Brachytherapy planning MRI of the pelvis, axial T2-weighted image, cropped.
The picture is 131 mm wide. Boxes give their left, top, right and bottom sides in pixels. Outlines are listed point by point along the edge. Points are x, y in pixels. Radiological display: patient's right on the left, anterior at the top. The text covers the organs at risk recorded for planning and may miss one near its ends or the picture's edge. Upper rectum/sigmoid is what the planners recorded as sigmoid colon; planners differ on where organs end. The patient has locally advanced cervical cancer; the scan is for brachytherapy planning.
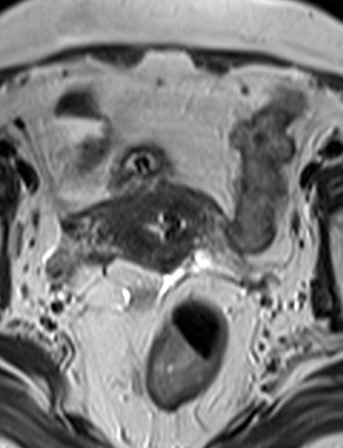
This slice includes the bladder and the rectum. The bladder measures 23 x 16 mm (width x depth). The rectum is 32 x 42 mm in width and depth here.
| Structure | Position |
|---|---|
| bladder | outline (141, 144) (158, 144) (164, 150) (167, 164) (150, 176) (135, 176) (115, 184) (110, 178) (110, 173) (133, 147) |
| rectum | outline (181, 302) (207, 302) (227, 322) (227, 333) (204, 385) (178, 407) (164, 407) (147, 385) (150, 344) |